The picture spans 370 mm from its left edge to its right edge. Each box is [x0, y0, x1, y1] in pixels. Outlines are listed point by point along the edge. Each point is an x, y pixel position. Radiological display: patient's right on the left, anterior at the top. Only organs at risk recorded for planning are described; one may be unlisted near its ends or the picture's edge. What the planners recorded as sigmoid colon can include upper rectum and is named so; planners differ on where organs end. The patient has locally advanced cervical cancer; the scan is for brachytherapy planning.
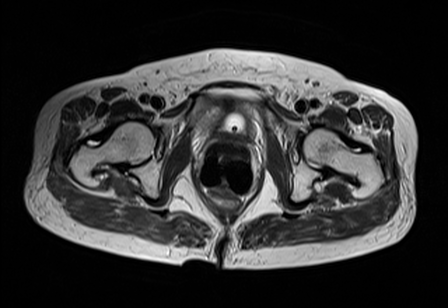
Brachytherapy planning MRI of the pelvis, axial T2 slice, whole slice.
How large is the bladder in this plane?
The bladder is 36 x 30 mm in width and depth on this image.
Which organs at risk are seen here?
Organs at risk on this image: the bladder and the rectum.
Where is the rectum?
Box [206, 190, 240, 210].
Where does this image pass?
This image is taken about 1 cm below the center of the femoral heads.
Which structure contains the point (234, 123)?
Bladder.